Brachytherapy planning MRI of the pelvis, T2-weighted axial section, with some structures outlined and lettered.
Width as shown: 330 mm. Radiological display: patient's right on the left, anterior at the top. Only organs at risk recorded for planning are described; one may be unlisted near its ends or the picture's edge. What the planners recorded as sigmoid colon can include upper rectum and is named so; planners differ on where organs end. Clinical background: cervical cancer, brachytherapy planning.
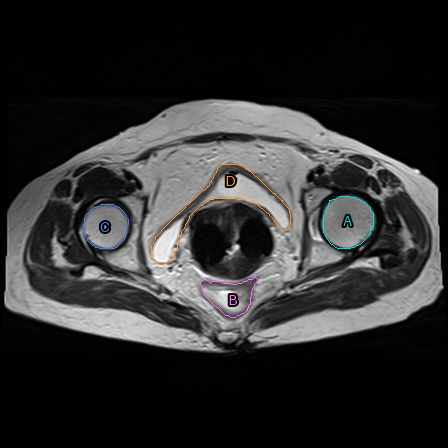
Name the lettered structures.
A: left femoral head
B: rectum
C: right femoral head
D: bladder
The slice passes near the widest part of the femoral heads. The bladder is 10.3 x 7.3 cm in width and depth on this image. A gap of 26 mm separates the bladder from the rectum on this image. On this section the femoral heads are 3.5 cm (right) and 4.1 cm (left) across.